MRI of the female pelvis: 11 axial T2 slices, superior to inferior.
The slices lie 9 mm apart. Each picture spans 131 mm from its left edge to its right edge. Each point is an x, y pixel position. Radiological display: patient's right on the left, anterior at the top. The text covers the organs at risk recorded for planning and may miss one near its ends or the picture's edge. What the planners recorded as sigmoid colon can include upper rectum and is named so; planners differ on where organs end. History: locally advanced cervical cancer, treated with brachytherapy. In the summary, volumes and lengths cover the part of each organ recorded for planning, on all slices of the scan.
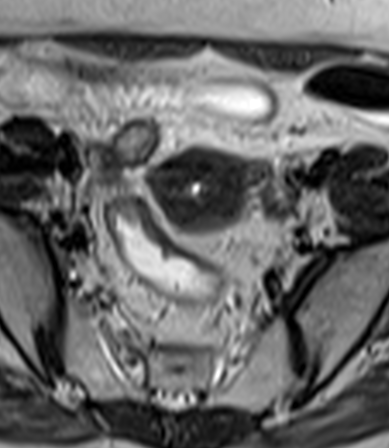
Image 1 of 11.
Points: upper rectum/sigmoid (180, 276).
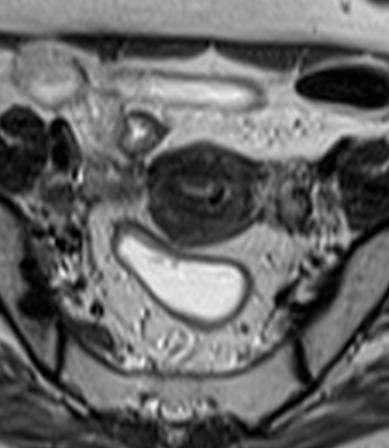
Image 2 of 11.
Points: upper rectum/sigmoid (207, 293). The upper rectum/sigmoid is seen across the midline.
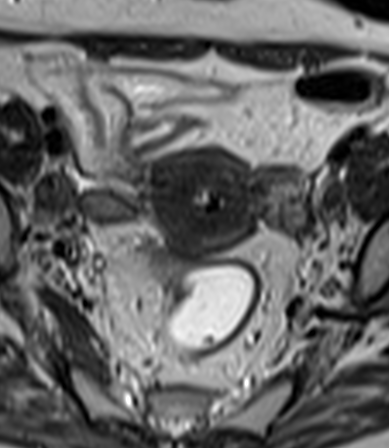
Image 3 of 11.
Points: upper rectum/sigmoid (211, 297). The upper rectum/sigmoid is seen across the midline.
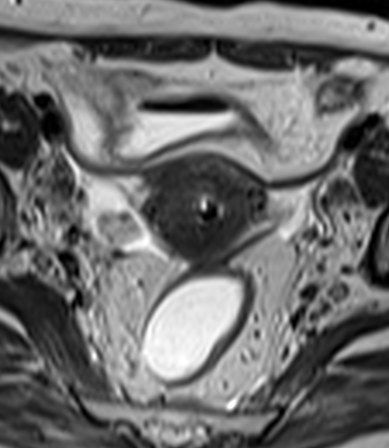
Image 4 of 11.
Points: rectum (197, 321).
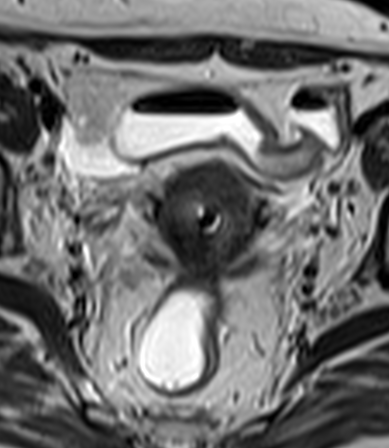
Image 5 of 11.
Points: rectum (180, 355). The rectum is 28 x 40 mm in width and depth here.
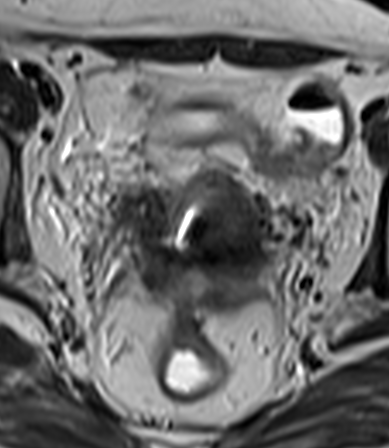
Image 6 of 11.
Points: urinary bladder (139, 91), rectum (187, 352). The rectum measures 22 x 30 mm (width x depth).
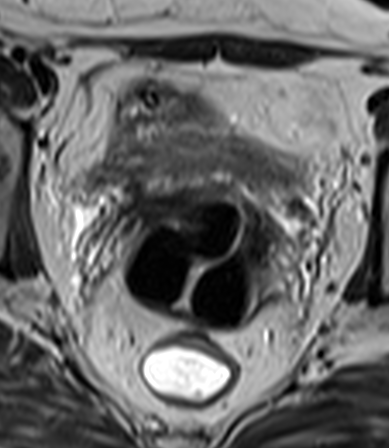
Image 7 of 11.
Points: urinary bladder (159, 128), rectum (204, 372). The urinary bladder is 76 x 38 mm in width and depth on this image. The rectum is 32 x 25 mm in width and depth here.
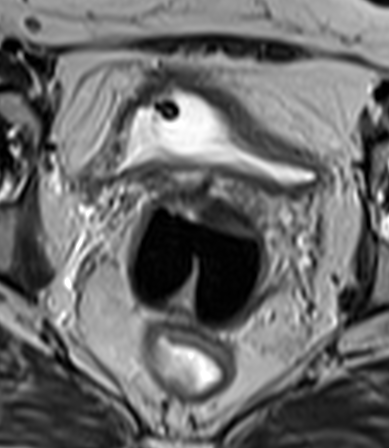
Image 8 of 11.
Points: urinary bladder (177, 115), rectum (173, 352). The urinary bladder and the rectum lie 49 mm apart at their closest.
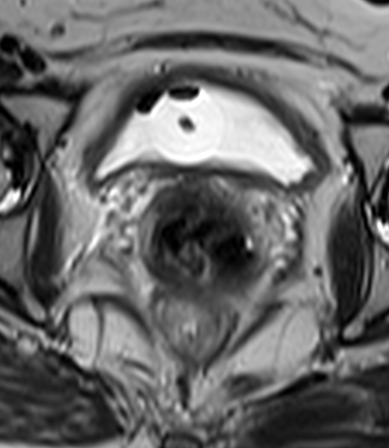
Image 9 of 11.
Points: urinary bladder (173, 118), rectum (194, 328). The urinary bladder is 82 x 40 mm in width and depth on this image. The rectum is 24 x 22 mm in width and depth here. The urinary bladder and the rectum lie 42 mm apart at their closest.
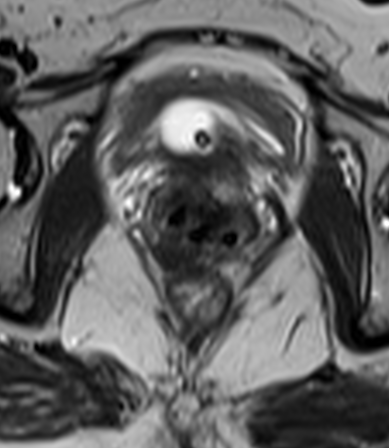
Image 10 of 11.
Points: urinary bladder (194, 111), rectum (201, 300). The urinary bladder measures 61 x 36 mm (width x depth). The rectum measures 20 x 20 mm (width x depth). The urinary bladder and the rectum lie 39 mm apart at their closest.
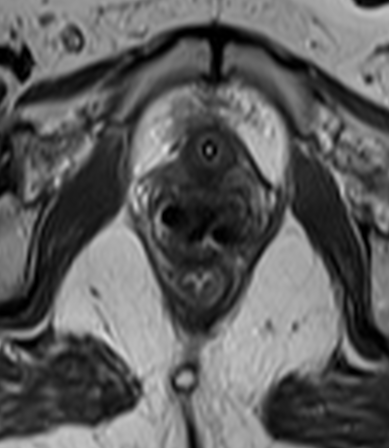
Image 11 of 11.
Points: rectum (201, 283).
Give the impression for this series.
- The urinary bladder takes up about 64 mL and is 4.2 cm tall as recorded.
- Rectum, recorded part: about 43 mL over 7.8 cm.
- The recorded part of the upper rectum/sigmoid is 3.0 cm tall, about 21 mL.
- The rectum is deepest on image 5 (40 mm front to back).